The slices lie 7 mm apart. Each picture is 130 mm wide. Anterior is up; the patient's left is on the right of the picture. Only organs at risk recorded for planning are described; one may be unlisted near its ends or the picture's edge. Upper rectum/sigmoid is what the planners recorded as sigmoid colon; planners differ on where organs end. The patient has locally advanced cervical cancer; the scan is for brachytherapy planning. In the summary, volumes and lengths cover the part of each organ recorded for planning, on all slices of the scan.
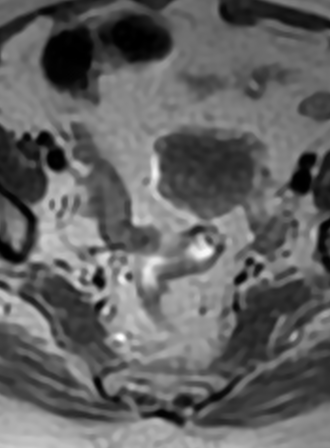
Pelvic MRI: 11 axial T2-weighted images, ordered from cranial to caudal.
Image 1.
Organs at risk on this slice: the upper rectum/sigmoid. The upper rectum/sigmoid is seen across the midline.
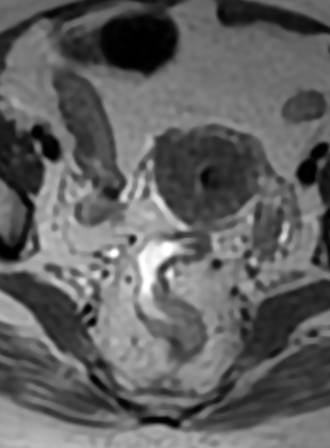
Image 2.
Organs at risk on this slice: the upper rectum/sigmoid. The upper rectum/sigmoid lies across the midline.
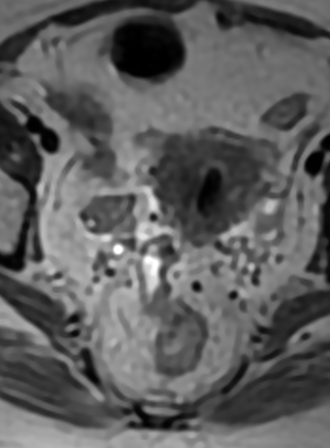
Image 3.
Organs at risk on this slice: the upper rectum/sigmoid. The upper rectum/sigmoid lies across the midline.
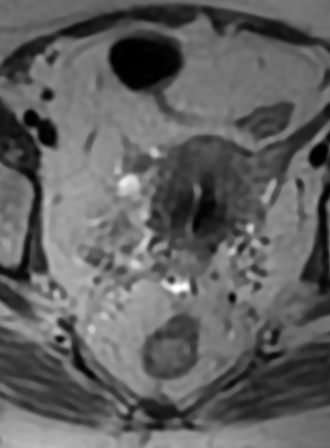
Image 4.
Organs at risk on this image: the rectum.
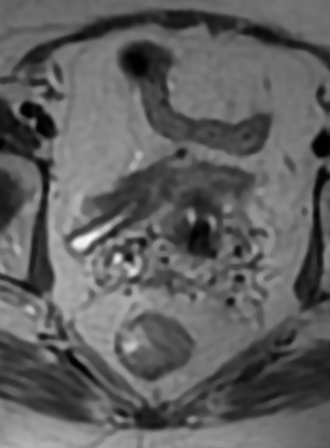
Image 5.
This slice includes the urinary bladder and the rectum. The urinary bladder measures 7.5 x 4.0 cm (width x depth).
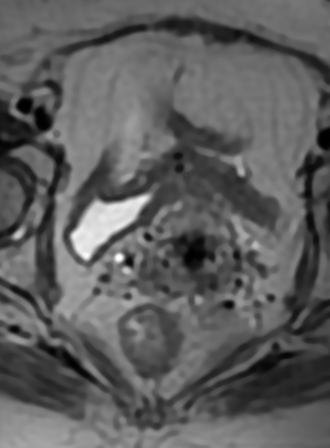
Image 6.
Organs at risk on this slice: the urinary bladder and the rectum. The rectum is 2.4 x 3.0 cm in width and depth here.
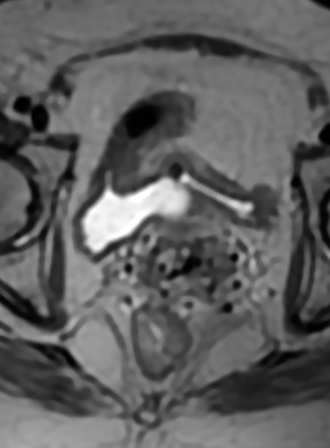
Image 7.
This slice includes the urinary bladder and the rectum. The rectum measures 2.2 x 3.0 cm (width x depth). The urinary bladder and the rectum lie 25 mm apart at their closest.
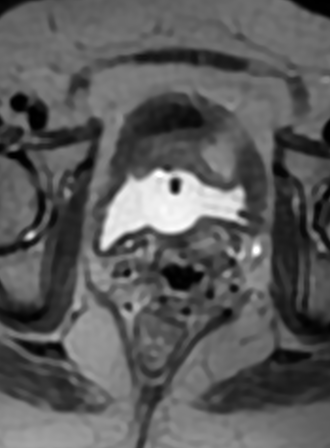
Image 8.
Organs at risk on this image: the urinary bladder and the rectum.
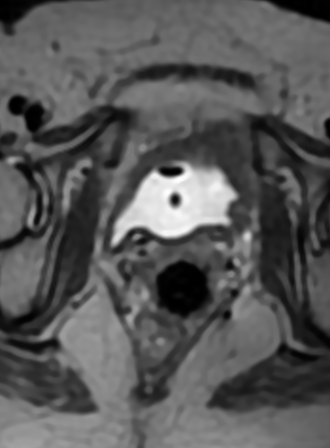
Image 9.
Organs at risk on this image: the urinary bladder and the rectum. The urinary bladder is 5.8 x 5.1 cm in width and depth on this image. The rectum is 1.8 x 2.1 cm in width and depth here.
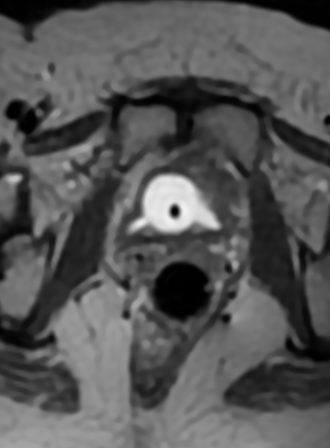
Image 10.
Organs at risk on this image: the urinary bladder and the rectum. The urinary bladder measures 4.8 x 3.9 cm (width x depth). The rectum is 1.9 x 2.6 cm in width and depth here.
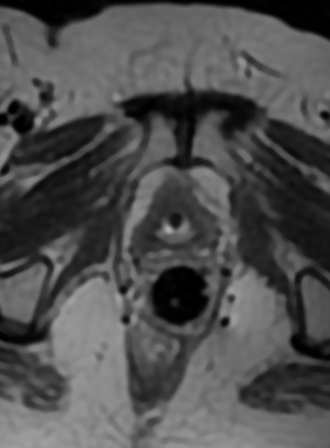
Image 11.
Organs at risk on this image: the urinary bladder and the rectum. The urinary bladder measures 3.2 x 2.6 cm (width x depth).
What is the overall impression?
- The urinary bladder takes up about 87 mL and is 5.3 cm tall as recorded.
- The recorded part of the rectum is 5.6 cm tall, about 23 mL.
- Upper rectum/sigmoid, recorded part: about 18 mL over 2.1 cm in height.
- The rectum is deepest on image 6 (30 mm front to back).